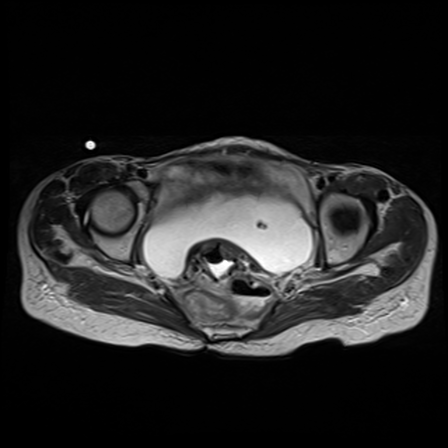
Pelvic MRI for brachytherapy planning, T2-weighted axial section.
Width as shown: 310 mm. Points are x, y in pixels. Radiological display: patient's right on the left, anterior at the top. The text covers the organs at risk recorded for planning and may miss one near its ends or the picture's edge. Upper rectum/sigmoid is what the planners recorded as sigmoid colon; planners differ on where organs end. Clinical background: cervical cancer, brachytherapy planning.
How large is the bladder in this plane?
The urinary bladder is 120 x 62 mm in width and depth on this image.
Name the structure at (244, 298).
Upper rectum/sigmoid colon.
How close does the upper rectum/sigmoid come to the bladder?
The upper rectum/sigmoid colon lies 9 mm from the urinary bladder.
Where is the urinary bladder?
(269, 227).
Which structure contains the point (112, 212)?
Right femoral head.
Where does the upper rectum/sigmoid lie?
The upper rectum/sigmoid colon is seen across the midline.